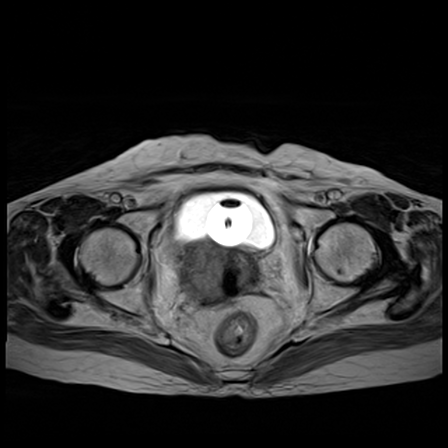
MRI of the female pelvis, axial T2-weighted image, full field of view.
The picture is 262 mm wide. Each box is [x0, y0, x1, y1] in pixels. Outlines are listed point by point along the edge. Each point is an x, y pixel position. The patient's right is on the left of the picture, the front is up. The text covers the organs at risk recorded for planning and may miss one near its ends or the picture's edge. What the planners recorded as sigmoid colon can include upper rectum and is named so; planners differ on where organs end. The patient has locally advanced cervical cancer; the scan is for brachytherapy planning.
The slice passes near the center of the femoral heads. This slice includes the urinary bladder, the rectum and both femoral heads. The urinary bladder is 6.1 x 4.0 cm in width and depth on this image. The urinary bladder and the rectum lie 35 mm apart at their closest. On this section the femoral heads are 3.7 cm (right) and 3.8 cm (left) across.
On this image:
- Urinary bladder: box [169, 185, 273, 252]
- Rectum: box [214, 311, 258, 356]
- Right femoral head: box [78, 227, 138, 286]
- Left femoral head: box [316, 220, 374, 282]